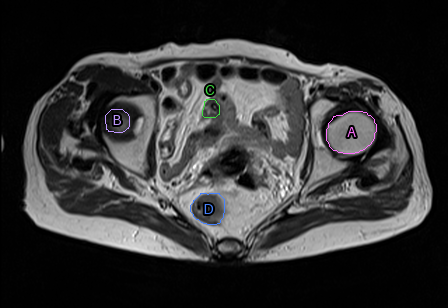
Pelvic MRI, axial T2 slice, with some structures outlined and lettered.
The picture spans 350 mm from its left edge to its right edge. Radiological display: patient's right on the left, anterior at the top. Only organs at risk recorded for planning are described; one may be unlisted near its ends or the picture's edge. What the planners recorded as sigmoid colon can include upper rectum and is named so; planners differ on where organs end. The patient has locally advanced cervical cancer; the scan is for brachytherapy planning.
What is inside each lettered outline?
A: left femoral head
B: right femoral head
C: bladder
D: rectum
Level: about 1.5 cm above the center of the femoral heads. The bladder is 14 x 14 mm in width and depth on this image.